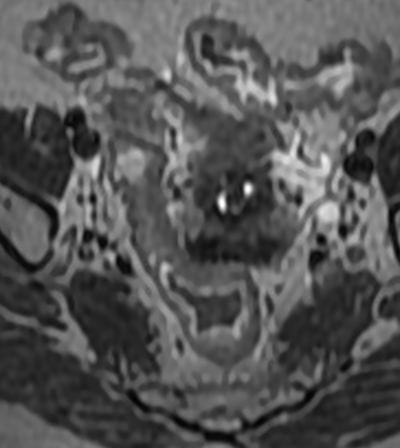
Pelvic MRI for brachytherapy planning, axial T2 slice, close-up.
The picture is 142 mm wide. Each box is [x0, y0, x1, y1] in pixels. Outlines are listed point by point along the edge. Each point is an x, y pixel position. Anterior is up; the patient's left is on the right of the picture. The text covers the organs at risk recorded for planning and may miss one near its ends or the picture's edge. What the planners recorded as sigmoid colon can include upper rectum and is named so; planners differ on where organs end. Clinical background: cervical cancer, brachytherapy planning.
Organs at risk on this image: the upper rectum/sigmoid colon.
[{"name": "upper rectum/sigmoid colon", "at": "outline 117,132 159,146 168,157 165,194 185,240 185,280 218,286 249,275 255,282 258,341 229,370 207,365 192,352 139,266 115,187 110,139"}]